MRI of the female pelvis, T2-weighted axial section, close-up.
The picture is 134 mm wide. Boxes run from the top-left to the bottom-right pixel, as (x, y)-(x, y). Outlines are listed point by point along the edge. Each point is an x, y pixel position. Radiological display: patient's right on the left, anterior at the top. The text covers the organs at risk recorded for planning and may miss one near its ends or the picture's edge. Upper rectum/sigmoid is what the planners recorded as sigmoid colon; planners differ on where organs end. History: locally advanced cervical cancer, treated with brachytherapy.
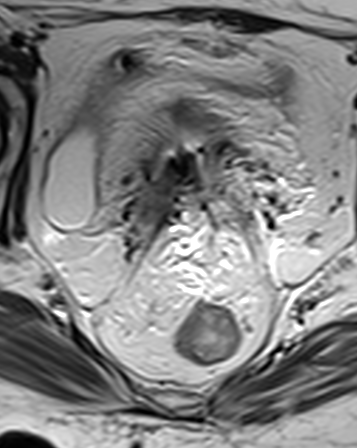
The rectum is 23 x 24 mm in width and depth here. The urinary bladder and the rectum lie 50 mm apart at their closest.
Urinary bladder: outline (114, 46) (134, 46) (165, 63) (258, 88) (275, 86) (286, 66) (292, 88) (280, 100) (252, 103) (156, 74) (134, 88) (108, 122) (94, 215) (77, 230) (63, 230) (40, 215) (46, 156) (83, 100) (94, 69).
The rectum lies at box (175, 299)-(236, 363).